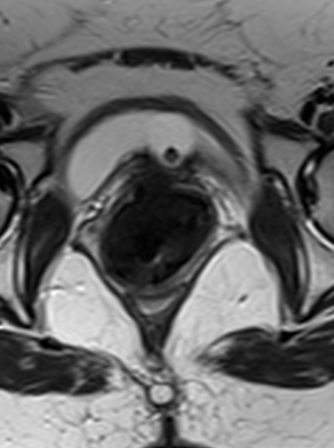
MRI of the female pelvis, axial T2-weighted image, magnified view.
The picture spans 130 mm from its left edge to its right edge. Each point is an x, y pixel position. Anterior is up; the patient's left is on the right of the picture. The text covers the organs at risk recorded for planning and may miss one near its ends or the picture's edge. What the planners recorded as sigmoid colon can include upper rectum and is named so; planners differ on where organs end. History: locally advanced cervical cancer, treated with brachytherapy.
The bladder measures 72 x 40 mm (width x depth). The rectum is 22 x 12 mm in width and depth here. The bladder and the rectum lie 43 mm apart at their closest.
Bladder: (167, 130).
The rectum lies at (153, 304).